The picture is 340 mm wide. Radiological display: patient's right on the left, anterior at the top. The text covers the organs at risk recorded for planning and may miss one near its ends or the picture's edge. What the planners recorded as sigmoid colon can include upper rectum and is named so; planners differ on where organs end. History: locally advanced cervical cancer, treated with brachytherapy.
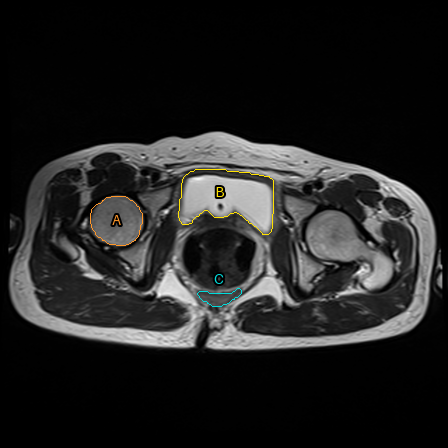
Brachytherapy planning MRI of the pelvis, axial T2 slice, with some structures outlined and lettered.
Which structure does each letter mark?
A: right femoral head
B: urinary bladder
C: rectum
Level: about 1 cm below the center of the femoral heads.